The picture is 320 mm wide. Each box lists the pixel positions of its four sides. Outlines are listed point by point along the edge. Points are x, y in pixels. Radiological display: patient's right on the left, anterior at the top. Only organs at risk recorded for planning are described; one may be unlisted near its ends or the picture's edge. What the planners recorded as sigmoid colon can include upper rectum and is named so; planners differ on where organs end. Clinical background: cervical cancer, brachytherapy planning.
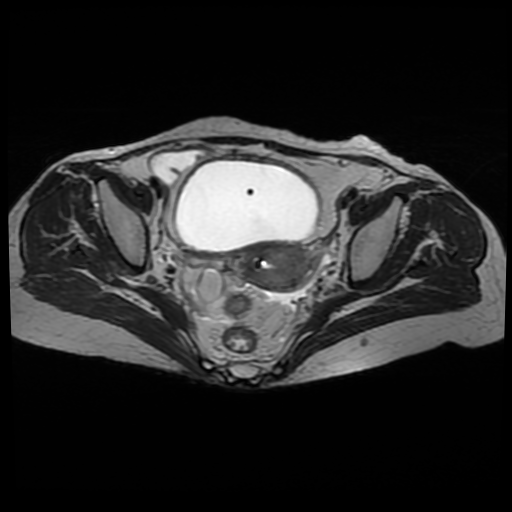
Pelvic MRI for brachytherapy planning, T2-weighted axial section, full field of view.
This image is taken about 3 cm cranial to the center of the femoral heads. Organs at risk on this slice: the bladder, the rectum and the upper rectum/sigmoid colon. The rectum is 22 x 18 mm in width and depth here. The upper rectum/sigmoid colon is seen to the patient's right of the midline.
Positions:
- Bladder: box left=171, top=154, right=321, bottom=252
- Rectum: box left=222, top=324, right=256, bottom=352
- Upper rectum/sigmoid colon: box left=225, top=293, right=251, bottom=313